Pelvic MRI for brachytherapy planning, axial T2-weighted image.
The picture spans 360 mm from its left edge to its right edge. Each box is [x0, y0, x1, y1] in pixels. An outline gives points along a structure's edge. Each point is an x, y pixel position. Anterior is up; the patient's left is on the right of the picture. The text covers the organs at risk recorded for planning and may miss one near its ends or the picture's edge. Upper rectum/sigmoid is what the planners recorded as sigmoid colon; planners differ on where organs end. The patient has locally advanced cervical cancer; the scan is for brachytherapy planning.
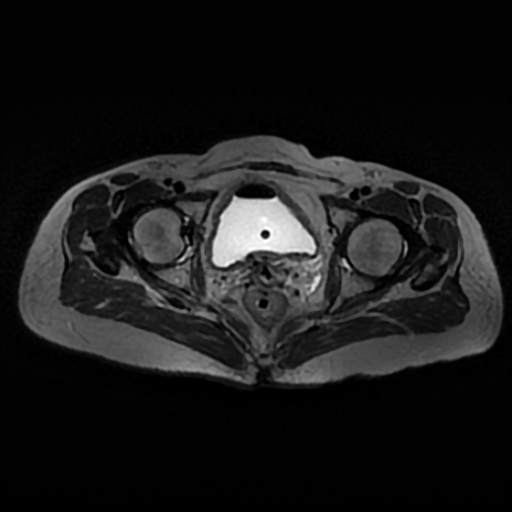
Level: near the widest part of the femoral heads. Organs at risk on this image: the urinary bladder, the rectum and both femoral heads. The urinary bladder is 7.9 x 6.7 cm in width and depth on this image. A gap of 22 mm separates the urinary bladder from the rectum on this image. In this plane the right femoral head is 4.0 cm across and the left 4.2 cm.
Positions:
- Urinary bladder: outline 243,175 274,179 290,194 311,223 319,244 315,255 254,251 222,269 214,266 207,253 207,242 215,229 212,217 216,204 222,190
- Rectum: outline 255,288 272,289 284,293 287,297 287,311 281,321 272,329 261,327 243,305 245,294
- Right femoral head: outline 153,209 168,209 176,214 180,222 183,248 166,262 151,263 147,261 133,236 136,223 144,214
- Left femoral head: outline 371,217 393,223 402,236 402,246 396,260 389,268 379,274 368,274 358,270 346,253 347,237 360,223